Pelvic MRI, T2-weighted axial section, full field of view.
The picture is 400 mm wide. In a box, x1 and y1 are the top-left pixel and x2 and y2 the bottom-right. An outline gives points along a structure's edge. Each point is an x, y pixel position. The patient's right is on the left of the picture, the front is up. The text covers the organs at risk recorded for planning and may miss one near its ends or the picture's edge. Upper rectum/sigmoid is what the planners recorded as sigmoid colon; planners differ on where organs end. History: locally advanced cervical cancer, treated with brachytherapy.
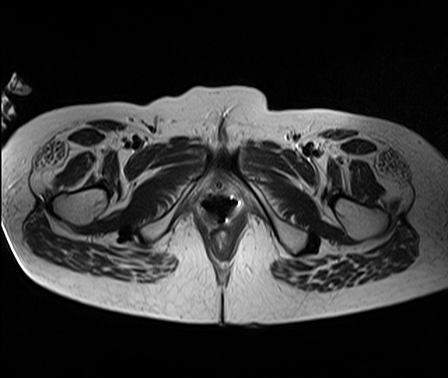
This image is taken about 4 cm caudal to the center of the femoral heads. Organs at risk on this slice: the rectum. The rectum is 18 x 24 mm in width and depth here.
The rectum is seen at box x1=211 y1=228 x2=230 y2=254.